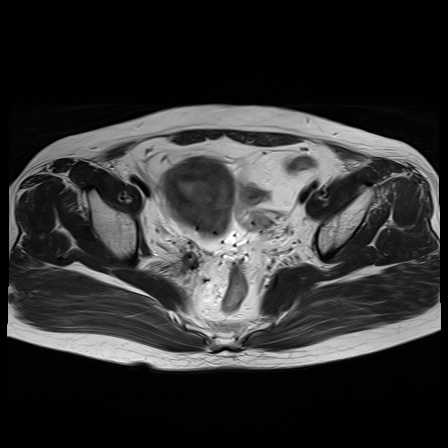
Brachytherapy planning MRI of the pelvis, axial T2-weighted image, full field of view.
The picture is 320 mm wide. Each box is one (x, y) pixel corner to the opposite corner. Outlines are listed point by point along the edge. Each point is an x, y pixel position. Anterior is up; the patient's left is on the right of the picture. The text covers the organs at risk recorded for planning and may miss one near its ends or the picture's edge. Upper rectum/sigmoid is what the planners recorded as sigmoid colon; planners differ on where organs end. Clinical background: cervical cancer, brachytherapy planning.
This image is taken about 3 cm cranial to the center of the femoral heads. The upper rectum/sigmoid lies to the patient's left of the midline.
The upper rectum/sigmoid lies at box (223, 264) to (247, 310).